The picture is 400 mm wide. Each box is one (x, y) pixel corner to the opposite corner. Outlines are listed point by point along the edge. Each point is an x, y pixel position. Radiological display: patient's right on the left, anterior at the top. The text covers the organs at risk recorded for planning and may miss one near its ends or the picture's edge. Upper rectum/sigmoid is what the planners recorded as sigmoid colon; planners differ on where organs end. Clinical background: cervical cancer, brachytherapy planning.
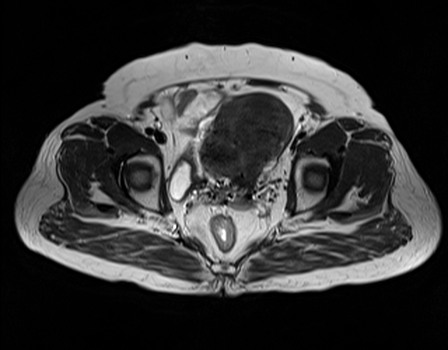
Pelvic MRI, axial T2 slice.
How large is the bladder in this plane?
The bladder measures 35 x 55 mm (width x depth).
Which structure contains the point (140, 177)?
Right femoral head.
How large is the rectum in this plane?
The rectum measures 22 x 34 mm (width x depth).
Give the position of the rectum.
Box (210, 214) to (234, 251).
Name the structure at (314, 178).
Left femoral head.
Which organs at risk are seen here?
Organs at risk on this slice: the bladder, the rectum and both femoral heads.